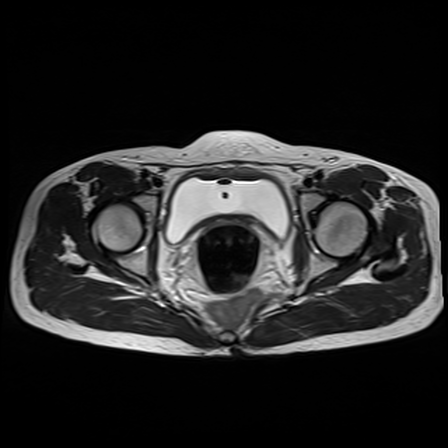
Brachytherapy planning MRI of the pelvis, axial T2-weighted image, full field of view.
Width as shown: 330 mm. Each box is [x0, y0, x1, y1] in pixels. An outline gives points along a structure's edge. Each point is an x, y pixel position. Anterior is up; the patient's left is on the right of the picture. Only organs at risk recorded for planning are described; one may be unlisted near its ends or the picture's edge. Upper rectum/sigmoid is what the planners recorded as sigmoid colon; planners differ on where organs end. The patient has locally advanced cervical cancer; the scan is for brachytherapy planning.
The slice passes near the center of the femoral heads. The bladder measures 9.4 x 5.7 cm (width x depth). The bladder and the rectum lie 40 mm apart at their closest. On this section the femoral heads are 3.6 cm (right) and 4.2 cm (left) across.
[{"name": "bladder", "at": "outline 227,167 258,170 270,174 282,184 290,209 287,235 276,238 254,216 221,213 200,221 178,241 167,242 164,214 177,181 191,171"}, {"name": "rectum", "at": "outline 251,290 259,290 261,296 238,328 221,325 207,308 207,304 214,300 233,300"}, {"name": "right femoral head", "at": "outline 118,203 130,207 140,223 137,241 125,249 107,248 101,244 98,237 98,220 101,213 111,205"}, {"name": "left femoral head", "at": "outline 333,202 352,203 366,219 366,234 361,242 345,255 325,252 314,237 322,210"}]